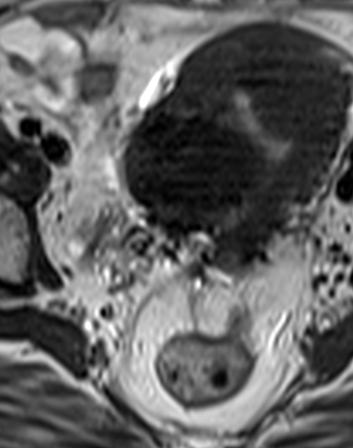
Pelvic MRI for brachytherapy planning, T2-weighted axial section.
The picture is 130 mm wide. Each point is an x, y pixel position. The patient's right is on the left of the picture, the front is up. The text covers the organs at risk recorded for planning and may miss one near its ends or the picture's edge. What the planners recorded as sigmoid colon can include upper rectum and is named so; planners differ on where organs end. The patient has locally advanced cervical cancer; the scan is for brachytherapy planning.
The rectum measures 36 x 28 mm (width x depth).
The urinary bladder lies at (83, 239).
The rectum lies at (198, 368).